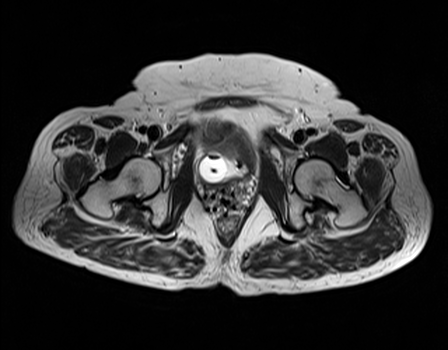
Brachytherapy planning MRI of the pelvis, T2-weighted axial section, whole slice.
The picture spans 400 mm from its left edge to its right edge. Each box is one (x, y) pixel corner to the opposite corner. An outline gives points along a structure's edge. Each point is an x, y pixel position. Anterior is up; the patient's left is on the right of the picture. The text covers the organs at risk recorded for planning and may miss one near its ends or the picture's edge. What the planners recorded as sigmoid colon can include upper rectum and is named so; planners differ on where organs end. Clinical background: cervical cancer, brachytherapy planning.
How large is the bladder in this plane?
The bladder measures 5.4 x 5.9 cm (width x depth).
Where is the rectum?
Outline 234,214 237,214 240,217 240,220 234,228 224,234 219,228 217,220 220,217 226,219.
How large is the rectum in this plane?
The rectum is 2.1 x 1.9 cm in width and depth here.
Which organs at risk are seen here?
Organs at risk on this slice: the bladder and the rectum.
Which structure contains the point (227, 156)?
Bladder.